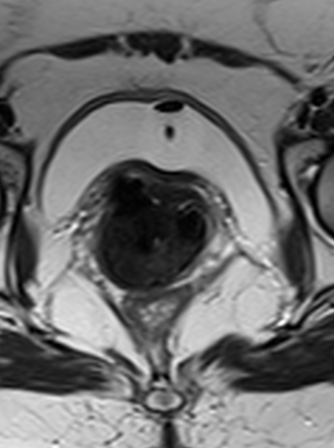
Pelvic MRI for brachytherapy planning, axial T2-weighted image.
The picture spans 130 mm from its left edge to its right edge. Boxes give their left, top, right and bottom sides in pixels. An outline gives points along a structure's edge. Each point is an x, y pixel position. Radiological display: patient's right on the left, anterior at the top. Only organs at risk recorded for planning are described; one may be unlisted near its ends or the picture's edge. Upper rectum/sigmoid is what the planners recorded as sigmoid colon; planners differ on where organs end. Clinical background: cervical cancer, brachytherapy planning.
Organs at risk on this image: the bladder and the rectum. The bladder is 9.2 x 6.2 cm in width and depth on this image. The rectum measures 2.6 x 2.1 cm (width x depth). The bladder and the rectum lie 29 mm apart at their closest.
[{"name": "bladder", "at": "outline (116, 88) (186, 94) (243, 139) (274, 198) (274, 229) (265, 243) (248, 243) (226, 200) (203, 181) (127, 158) (91, 181) (63, 217) (43, 215) (40, 170) (54, 127) (96, 94)"}, {"name": "rectum", "at": "outline (178, 285) (186, 285) (189, 293) (181, 302) (161, 333) (158, 335) (147, 335) (127, 313) (125, 302) (127, 299) (136, 299) (139, 302) (158, 299)"}]